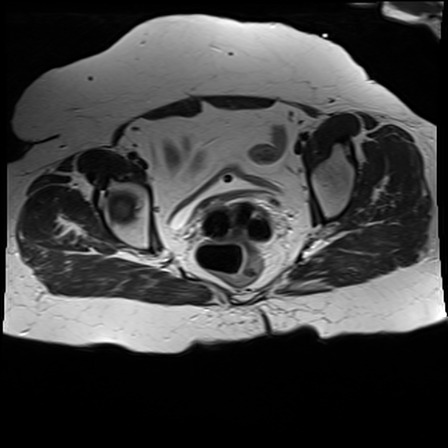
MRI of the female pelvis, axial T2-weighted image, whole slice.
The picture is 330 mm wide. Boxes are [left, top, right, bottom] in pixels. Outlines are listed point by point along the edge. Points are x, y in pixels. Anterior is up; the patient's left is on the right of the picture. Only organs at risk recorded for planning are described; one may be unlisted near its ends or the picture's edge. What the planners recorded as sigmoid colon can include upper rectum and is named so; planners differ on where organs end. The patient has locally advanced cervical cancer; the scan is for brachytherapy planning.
Level: about 2 cm cranial to the center of the femoral heads.
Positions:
- Urinary bladder: outline 226,163 238,164 241,171 247,175 258,175 268,179 270,184 279,188 279,195 269,196 256,191 228,191 200,207 184,226 178,227 170,224 168,217 177,202
- Rectum: outline 207,238 234,238 259,249 263,266 258,282 249,286 233,284 199,266 196,251